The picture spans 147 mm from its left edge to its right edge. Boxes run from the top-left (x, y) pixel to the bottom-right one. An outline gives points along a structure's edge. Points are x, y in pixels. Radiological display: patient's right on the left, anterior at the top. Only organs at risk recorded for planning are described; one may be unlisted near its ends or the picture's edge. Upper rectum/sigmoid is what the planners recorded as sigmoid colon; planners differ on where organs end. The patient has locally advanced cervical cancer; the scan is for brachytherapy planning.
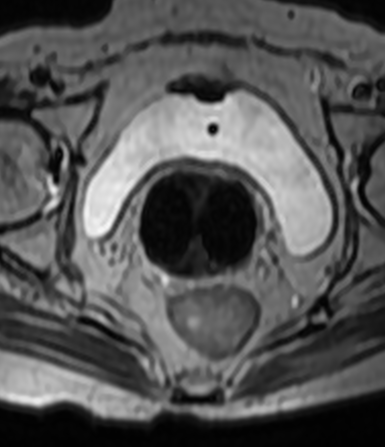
Brachytherapy planning MRI of the pelvis, T2-weighted axial section.
The bladder is 10.0 x 7.1 cm in width and depth on this image. The rectum measures 3.4 x 2.7 cm (width x depth).
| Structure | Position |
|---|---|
| bladder | box (78, 73) to (338, 258) |
| rectum | box (169, 288) to (258, 356) |